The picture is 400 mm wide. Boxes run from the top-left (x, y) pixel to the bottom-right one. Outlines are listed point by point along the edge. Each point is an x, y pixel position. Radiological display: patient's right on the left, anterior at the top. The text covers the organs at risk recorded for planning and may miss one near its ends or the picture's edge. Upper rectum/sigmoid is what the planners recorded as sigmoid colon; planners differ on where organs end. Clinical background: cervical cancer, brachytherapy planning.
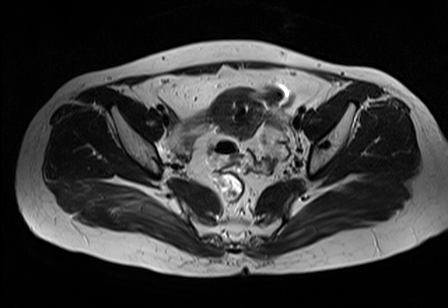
Pelvic MRI for brachytherapy planning, axial T2 slice, whole slice.
The slice passes about 4 cm cranial to the center of the femoral heads. The upper rectum/sigmoid colon is seen across the midline.
Upper rectum/sigmoid colon: box (204, 134) to (244, 202).